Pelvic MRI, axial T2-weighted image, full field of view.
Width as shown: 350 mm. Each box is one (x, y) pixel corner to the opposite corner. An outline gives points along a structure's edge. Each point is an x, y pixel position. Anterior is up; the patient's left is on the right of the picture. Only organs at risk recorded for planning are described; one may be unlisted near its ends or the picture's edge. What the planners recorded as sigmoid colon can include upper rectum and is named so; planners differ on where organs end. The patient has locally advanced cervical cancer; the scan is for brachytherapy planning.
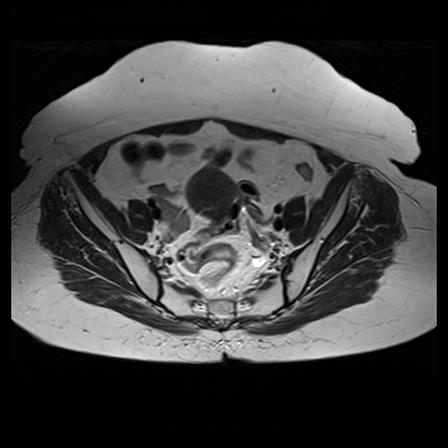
The slice passes about 6.5 cm cranial to the center of the femoral heads. The upper rectum/sigmoid is seen across the midline.
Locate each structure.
The upper rectum/sigmoid occupies box (176, 224) to (238, 272).